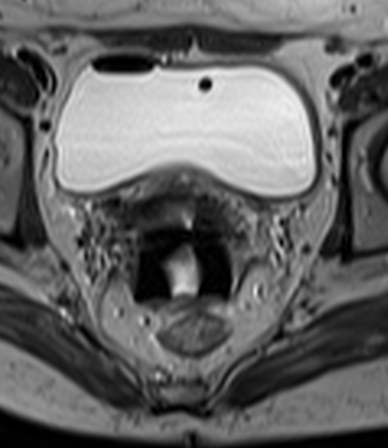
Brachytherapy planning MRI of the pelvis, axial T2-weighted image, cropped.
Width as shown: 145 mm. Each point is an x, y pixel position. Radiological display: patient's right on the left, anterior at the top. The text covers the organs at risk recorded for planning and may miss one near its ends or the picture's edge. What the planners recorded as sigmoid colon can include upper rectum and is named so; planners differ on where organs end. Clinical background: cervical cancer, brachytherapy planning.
Organs at risk on this image: the bladder and the rectum. The bladder is 101 x 55 mm in width and depth on this image. The rectum is 26 x 17 mm in width and depth here.
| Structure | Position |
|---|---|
| bladder | (252, 128) |
| rectum | (200, 333) |